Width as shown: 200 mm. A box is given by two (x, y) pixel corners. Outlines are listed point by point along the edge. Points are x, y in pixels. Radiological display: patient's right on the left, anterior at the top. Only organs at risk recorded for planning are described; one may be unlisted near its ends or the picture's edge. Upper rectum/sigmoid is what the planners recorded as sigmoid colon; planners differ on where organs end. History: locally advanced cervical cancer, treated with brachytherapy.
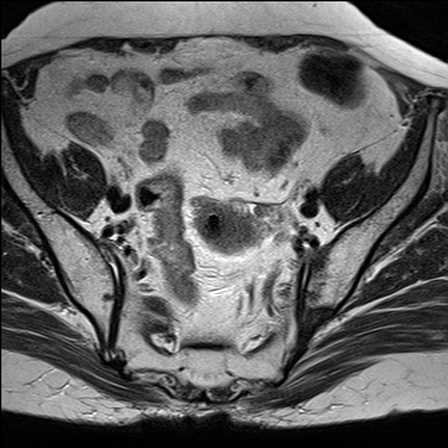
Pelvic MRI, T2-weighted axial section.
Level: about 5.5 cm cranial to the center of the femoral heads. Organs at risk on this image: the upper rectum/sigmoid. The upper rectum/sigmoid lies to the patient's right of the midline.
Positions:
- Upper rectum/sigmoid: outline (151, 172) (171, 172) (181, 185) (181, 223) (192, 248) (195, 279) (195, 293) (189, 298) (179, 296) (172, 277) (154, 255) (150, 247) (154, 223) (132, 199) (135, 181)